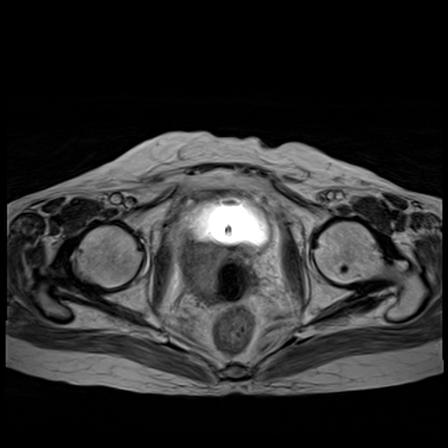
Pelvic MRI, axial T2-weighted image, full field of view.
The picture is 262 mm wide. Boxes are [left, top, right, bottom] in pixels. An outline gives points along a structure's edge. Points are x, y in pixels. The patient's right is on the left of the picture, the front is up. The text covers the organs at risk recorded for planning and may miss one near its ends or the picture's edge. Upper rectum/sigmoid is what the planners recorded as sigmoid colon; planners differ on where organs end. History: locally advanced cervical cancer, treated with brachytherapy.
The slice passes near the center of the femoral heads. The urinary bladder is 54 x 34 mm in width and depth on this image. The rectum measures 25 x 29 mm (width x depth). A gap of 32 mm separates the urinary bladder from the rectum on this image.
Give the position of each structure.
The urinary bladder is seen at box [179, 193, 271, 251].
The rectum occupies box [211, 304, 254, 353].
Right femoral head: box [73, 221, 143, 290].